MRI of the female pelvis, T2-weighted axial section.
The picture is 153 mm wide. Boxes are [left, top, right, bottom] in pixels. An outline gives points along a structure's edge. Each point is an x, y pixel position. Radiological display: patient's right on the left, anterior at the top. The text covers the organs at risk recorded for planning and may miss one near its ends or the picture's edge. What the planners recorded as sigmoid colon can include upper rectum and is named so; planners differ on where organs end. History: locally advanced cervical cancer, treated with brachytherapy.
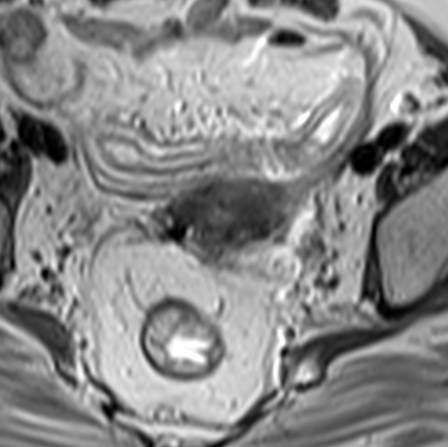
The rectum is 2.6 x 2.8 cm in width and depth here.
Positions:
- Rectum: box [146, 299, 222, 378]